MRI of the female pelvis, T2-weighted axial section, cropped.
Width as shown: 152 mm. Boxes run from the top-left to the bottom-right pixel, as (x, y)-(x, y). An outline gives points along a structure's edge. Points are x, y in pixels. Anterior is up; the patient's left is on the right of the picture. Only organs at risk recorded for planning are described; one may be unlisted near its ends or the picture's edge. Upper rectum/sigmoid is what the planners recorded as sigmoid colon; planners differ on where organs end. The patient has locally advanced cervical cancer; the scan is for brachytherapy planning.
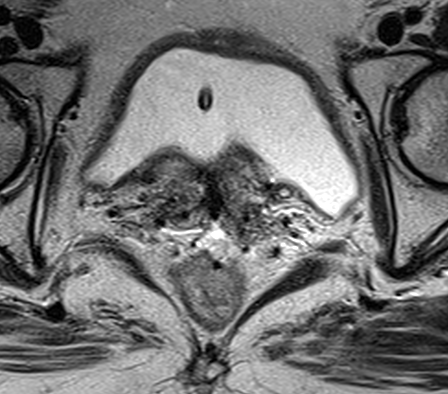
The rectum measures 24 x 23 mm (width x depth). A gap of 31 mm separates the bladder from the rectum on this image.
The bladder lies at outline (205, 28) (265, 39) (326, 91) (361, 168) (363, 195) (350, 210) (326, 216) (291, 184) (265, 179) (251, 151) (214, 164) (168, 151) (109, 194) (83, 183) (83, 159) (129, 68) (159, 41).
The rectum is seen at outline (192, 256) (212, 258) (232, 269) (241, 282) (236, 309) (219, 322) (208, 322) (194, 313) (172, 276) (173, 267).